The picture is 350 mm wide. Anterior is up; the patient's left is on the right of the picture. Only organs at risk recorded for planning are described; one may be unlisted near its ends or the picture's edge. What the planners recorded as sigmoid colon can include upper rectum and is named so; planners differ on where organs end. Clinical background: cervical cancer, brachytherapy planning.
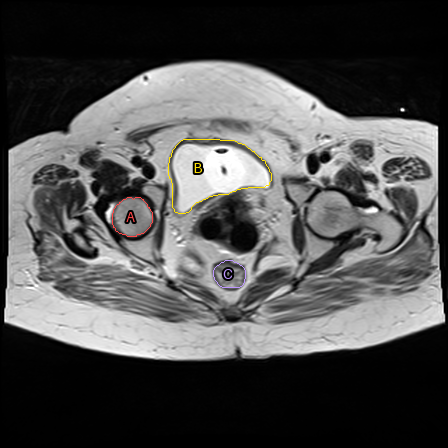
Pelvic MRI for brachytherapy planning, axial T2-weighted image, with some structures outlined and lettered.
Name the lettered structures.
A: right femoral head
B: bladder
C: rectum
The slice passes near the widest part of the femoral heads. The bladder and the rectum lie 47 mm apart at their closest.